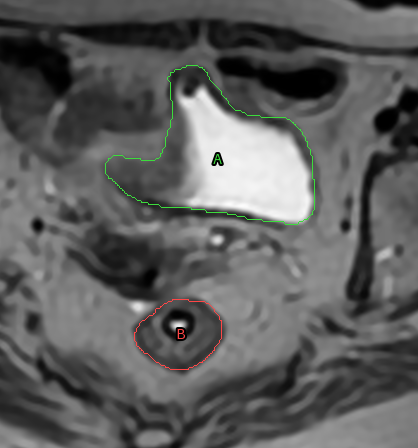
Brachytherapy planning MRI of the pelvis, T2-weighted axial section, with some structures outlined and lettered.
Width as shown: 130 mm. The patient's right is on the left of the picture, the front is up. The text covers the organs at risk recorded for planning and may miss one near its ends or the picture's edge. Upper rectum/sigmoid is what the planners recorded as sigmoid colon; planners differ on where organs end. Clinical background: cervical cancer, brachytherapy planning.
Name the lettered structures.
A: urinary bladder
B: rectum
The urinary bladder measures 65 x 50 mm (width x depth). The rectum is 27 x 22 mm in width and depth here.